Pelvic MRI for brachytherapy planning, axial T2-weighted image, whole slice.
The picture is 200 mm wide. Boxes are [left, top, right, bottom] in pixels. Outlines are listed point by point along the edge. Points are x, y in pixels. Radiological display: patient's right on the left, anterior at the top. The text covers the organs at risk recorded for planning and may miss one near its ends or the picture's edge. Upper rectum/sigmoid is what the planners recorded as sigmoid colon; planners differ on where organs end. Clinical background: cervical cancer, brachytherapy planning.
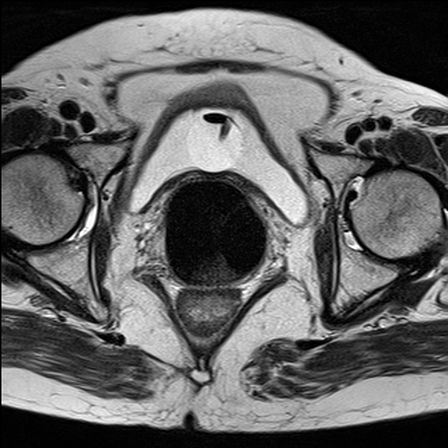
This image is taken about 1 cm caudal to the center of the femoral heads. Organs at risk on this image: the urinary bladder and the rectum. The urinary bladder measures 84 x 66 mm (width x depth). The rectum measures 30 x 21 mm (width x depth). The urinary bladder and the rectum lie 37 mm apart at their closest.
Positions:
- Urinary bladder: outline 210,79 233,81 254,102 282,157 311,195 312,212 304,224 289,221 265,192 226,170 184,172 137,212 126,212 125,196 154,123 174,94
- Rectum: box [176, 288, 243, 335]